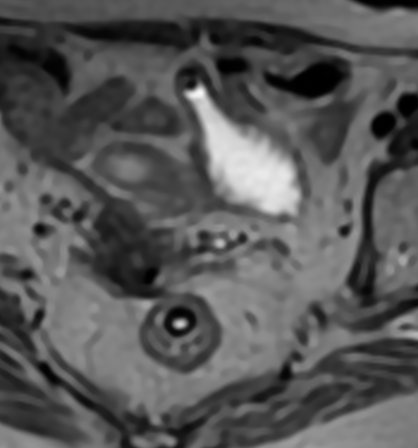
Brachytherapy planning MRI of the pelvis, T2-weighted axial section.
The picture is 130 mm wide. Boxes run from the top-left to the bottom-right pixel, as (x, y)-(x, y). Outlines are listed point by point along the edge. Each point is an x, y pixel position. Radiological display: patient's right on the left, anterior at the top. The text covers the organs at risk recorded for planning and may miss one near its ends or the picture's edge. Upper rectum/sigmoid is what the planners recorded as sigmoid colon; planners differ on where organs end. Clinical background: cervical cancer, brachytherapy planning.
The urinary bladder measures 42 x 50 mm (width x depth). The rectum measures 24 x 24 mm (width x depth).
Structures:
- Urinary bladder: outline (185, 60) (204, 68) (228, 113) (266, 120) (295, 142) (307, 189) (292, 213) (237, 216) (211, 197) (194, 168) (192, 118) (175, 89) (175, 70)
- Rectum: outline (173, 292) (204, 299) (218, 326) (213, 347) (189, 366) (173, 366) (149, 354) (142, 342) (146, 318)